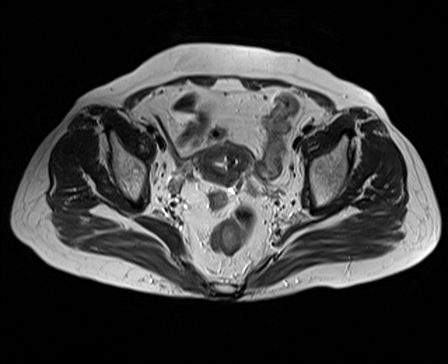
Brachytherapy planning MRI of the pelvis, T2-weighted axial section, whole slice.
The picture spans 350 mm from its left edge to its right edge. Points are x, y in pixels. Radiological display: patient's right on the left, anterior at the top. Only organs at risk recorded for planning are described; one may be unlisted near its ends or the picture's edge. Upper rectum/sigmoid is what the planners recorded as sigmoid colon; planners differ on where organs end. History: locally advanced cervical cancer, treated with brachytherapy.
The slice passes about 3 cm above the center of the femoral heads. Organs at risk on this slice: the bladder and the rectum. The bladder is 1.3 x 1.1 cm in width and depth on this image.
Bladder: (216, 133).
The rectum is seen at (230, 235).